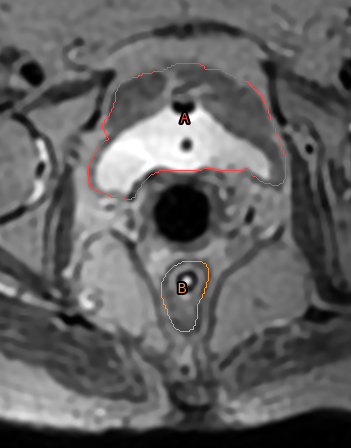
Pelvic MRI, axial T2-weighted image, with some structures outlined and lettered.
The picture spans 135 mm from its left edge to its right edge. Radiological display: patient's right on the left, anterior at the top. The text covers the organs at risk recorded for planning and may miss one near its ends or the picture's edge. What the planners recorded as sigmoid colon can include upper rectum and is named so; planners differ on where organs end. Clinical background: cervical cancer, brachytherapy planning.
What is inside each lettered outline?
A: bladder
B: rectum